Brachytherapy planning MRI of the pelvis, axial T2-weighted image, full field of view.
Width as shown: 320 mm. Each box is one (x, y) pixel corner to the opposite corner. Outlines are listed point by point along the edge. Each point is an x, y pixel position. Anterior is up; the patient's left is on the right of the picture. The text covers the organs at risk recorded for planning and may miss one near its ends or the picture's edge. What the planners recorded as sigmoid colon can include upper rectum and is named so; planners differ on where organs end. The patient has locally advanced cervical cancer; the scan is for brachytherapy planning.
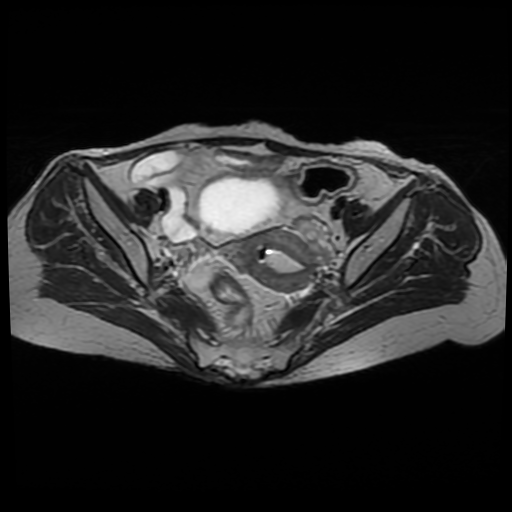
Level: about 4.5 cm cranial to the center of the femoral heads. This slice includes the bladder and the upper rectum/sigmoid. The upper rectum/sigmoid is seen to the patient's right of the midline.
[{"name": "bladder", "at": "outline 227,171 242,177 267,175 275,179 286,196 283,211 240,232 219,232 206,227 197,214 199,187 207,179"}, {"name": "upper rectum/sigmoid", "at": "outline 223,273 230,273 234,276 251,303 251,318 249,323 243,327 231,328 227,326 226,317 235,305 220,302 210,294 210,284 213,278"}]